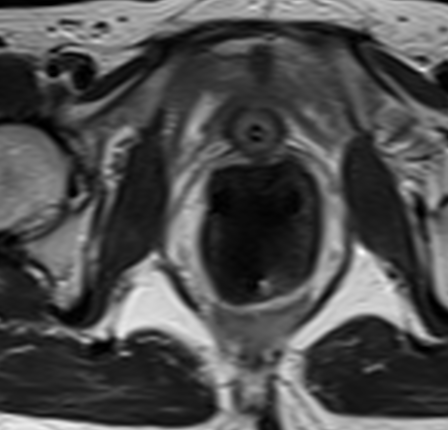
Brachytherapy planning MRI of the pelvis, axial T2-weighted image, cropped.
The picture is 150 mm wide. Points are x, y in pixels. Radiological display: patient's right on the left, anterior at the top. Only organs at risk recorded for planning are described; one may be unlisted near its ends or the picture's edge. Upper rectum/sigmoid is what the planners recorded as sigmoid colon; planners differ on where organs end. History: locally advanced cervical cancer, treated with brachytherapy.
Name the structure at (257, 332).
Rectum.
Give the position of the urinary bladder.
(291, 84).
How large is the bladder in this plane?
The urinary bladder measures 54 x 34 mm (width x depth).
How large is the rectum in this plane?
The rectum is 29 x 20 mm in width and depth here.
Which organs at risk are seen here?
This slice includes the urinary bladder and the rectum.